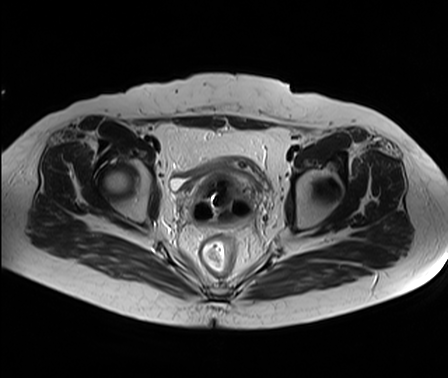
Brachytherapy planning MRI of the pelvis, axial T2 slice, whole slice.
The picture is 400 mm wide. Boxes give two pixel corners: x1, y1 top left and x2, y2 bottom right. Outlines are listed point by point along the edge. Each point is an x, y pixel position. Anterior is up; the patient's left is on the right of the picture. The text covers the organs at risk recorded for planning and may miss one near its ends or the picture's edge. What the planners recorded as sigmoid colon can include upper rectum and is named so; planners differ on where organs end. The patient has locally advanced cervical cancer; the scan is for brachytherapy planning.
Level: about 2 cm cranial to the center of the femoral heads. Organs at risk on this slice: the urinary bladder, the rectum and the right femoral head.
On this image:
- Urinary bladder: outline 227,156 241,156 247,158 252,158 263,170 270,186 268,189 259,189 249,178 238,171 228,168 219,168 210,171 191,182 179,192 174,192 168,186 168,179 172,174 184,170 191,170 213,157
- Rectum: outline 216,234 233,235 238,244 235,263 231,272 223,279 214,277 199,261 200,245
- Right femoral head: outline 111,171 125,172 130,178 130,185 122,195 114,195 104,186 104,178